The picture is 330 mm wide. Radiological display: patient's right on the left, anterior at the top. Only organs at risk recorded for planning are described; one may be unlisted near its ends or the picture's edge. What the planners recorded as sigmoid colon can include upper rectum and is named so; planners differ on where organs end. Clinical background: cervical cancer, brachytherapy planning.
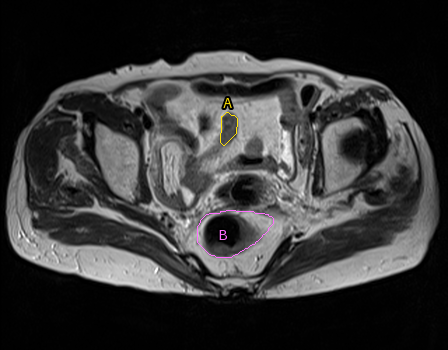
Pelvic MRI, T2-weighted axial section, with some structures outlined and lettered.
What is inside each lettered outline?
A: bladder
B: rectum
This image is taken about 2 cm above the center of the femoral heads.